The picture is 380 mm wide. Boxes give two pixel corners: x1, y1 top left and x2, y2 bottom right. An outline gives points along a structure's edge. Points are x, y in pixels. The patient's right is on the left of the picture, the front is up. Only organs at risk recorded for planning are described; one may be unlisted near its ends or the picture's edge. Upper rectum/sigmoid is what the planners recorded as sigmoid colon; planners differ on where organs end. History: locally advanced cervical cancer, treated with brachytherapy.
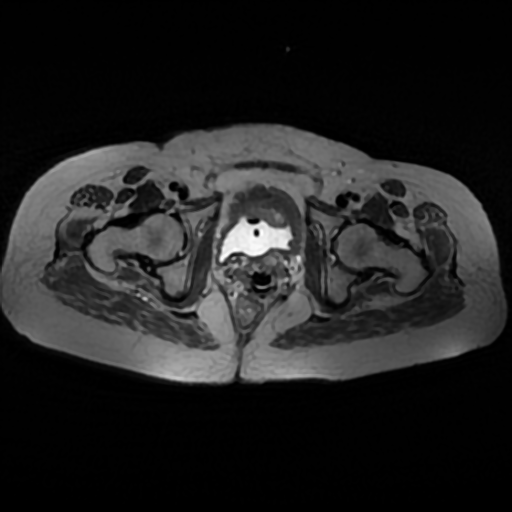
Pelvic MRI for brachytherapy planning, T2-weighted axial section, full field of view.
The slice passes about 0.5 cm below the center of the femoral heads. The rectum measures 1.7 x 2.3 cm (width x depth). The bladder and the rectum lie 28 mm apart at their closest.
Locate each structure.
Bladder: box x1=217 y1=184 x2=302 y2=263.
The rectum occupies box x1=238 y1=296 x2=260 y2=326.